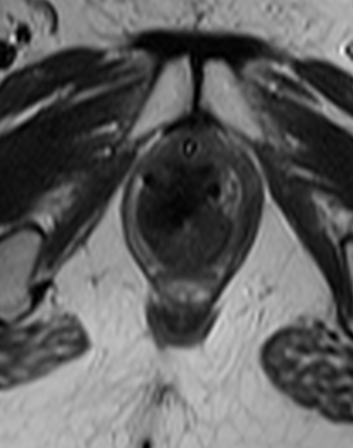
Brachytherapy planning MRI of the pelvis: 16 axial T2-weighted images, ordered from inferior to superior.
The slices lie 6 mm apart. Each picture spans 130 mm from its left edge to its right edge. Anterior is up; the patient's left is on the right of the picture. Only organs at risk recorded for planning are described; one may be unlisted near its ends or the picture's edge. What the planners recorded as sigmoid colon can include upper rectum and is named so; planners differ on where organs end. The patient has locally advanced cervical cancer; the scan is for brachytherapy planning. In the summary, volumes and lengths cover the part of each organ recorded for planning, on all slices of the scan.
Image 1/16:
This slice includes the rectum.
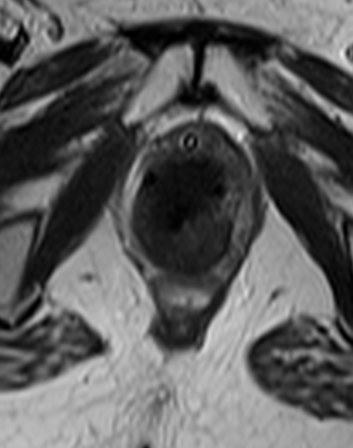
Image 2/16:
This slice includes the rectum.
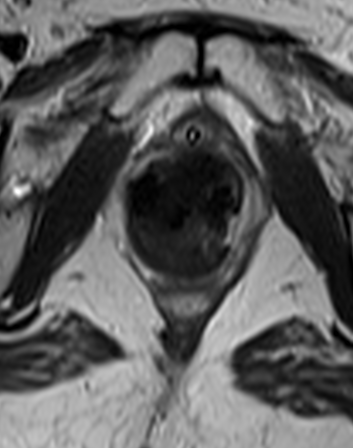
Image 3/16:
Organs at risk on this slice: the rectum.
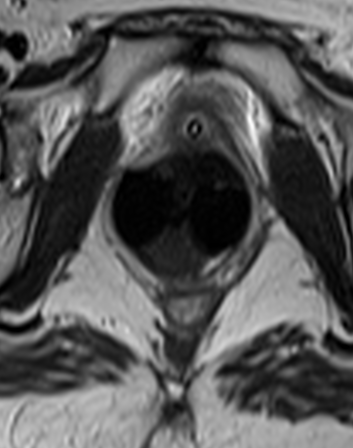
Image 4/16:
This slice includes the rectum. The rectum measures 2.6 x 1.5 cm (width x depth).
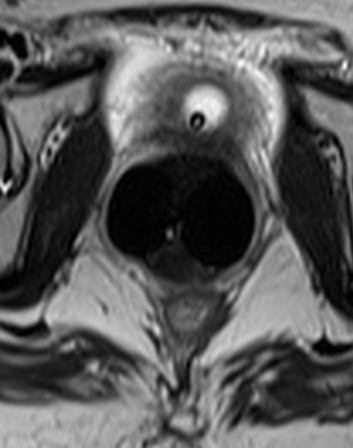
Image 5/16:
Organs at risk on this slice: the bladder and the rectum. The bladder measures 4.0 x 2.8 cm (width x depth). The rectum is 2.2 x 1.8 cm in width and depth here.
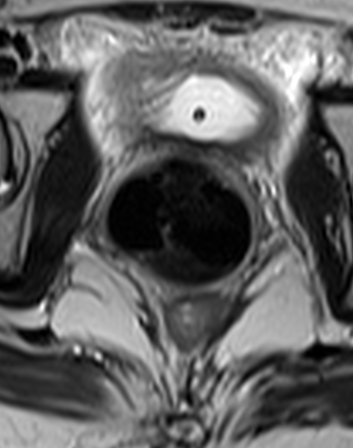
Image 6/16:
This slice includes the bladder and the rectum. The bladder and the rectum lie 56 mm apart at their closest.
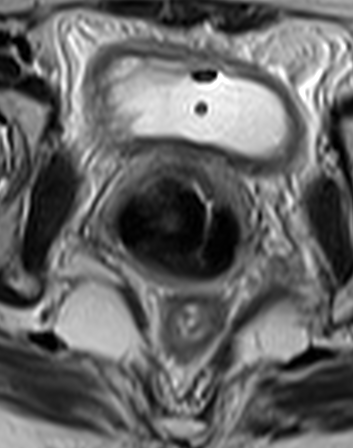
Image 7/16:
Organs at risk on this image: the bladder and the rectum. The bladder and the rectum lie 49 mm apart at their closest.
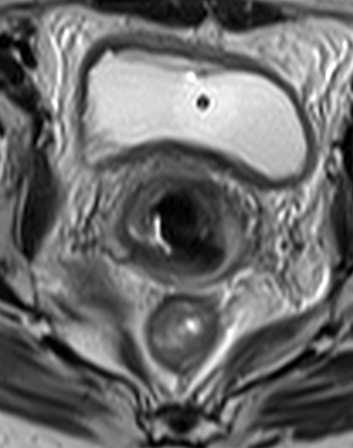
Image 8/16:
This slice includes the bladder and the rectum. The rectum is 2.8 x 3.0 cm in width and depth here. The bladder and the rectum lie 45 mm apart at their closest.
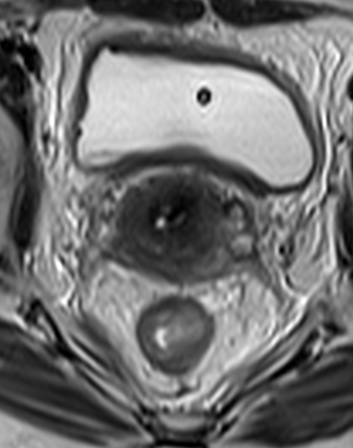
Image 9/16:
Organs at risk on this slice: the bladder and the rectum. The bladder measures 8.9 x 5.8 cm (width x depth). The rectum measures 3.0 x 3.0 cm (width x depth).
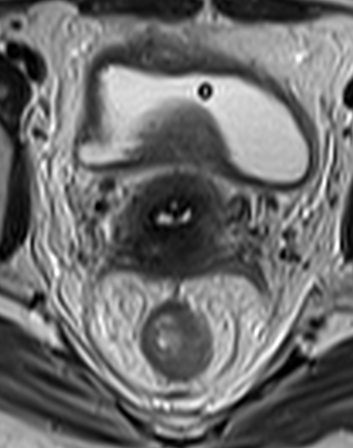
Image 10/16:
Organs at risk on this image: the bladder and the rectum. The rectum is 2.4 x 3.0 cm in width and depth here.
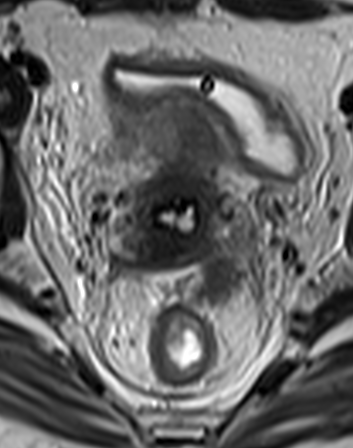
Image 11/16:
Organs at risk on this image: the bladder and the rectum. The bladder measures 7.4 x 4.4 cm (width x depth).
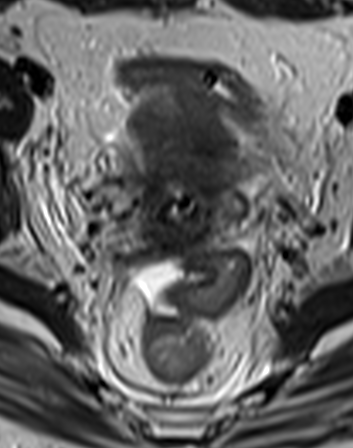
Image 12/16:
Organs at risk on this image: the bladder and the upper rectum/sigmoid colon. The bladder is 5.5 x 2.5 cm in width and depth on this image. The upper rectum/sigmoid colon is seen across the midline.
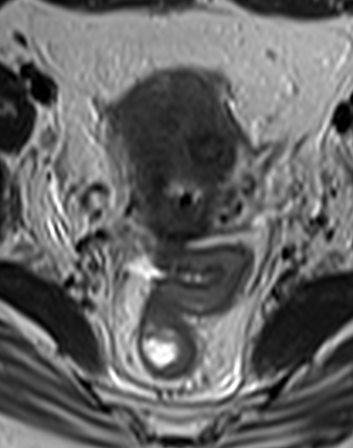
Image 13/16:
Organs at risk on this image: the upper rectum/sigmoid colon. The upper rectum/sigmoid colon lies across the midline.
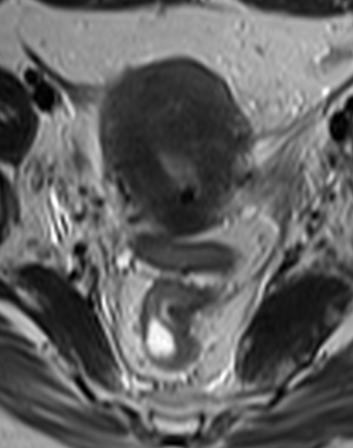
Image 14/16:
Organs at risk on this image: the upper rectum/sigmoid colon. This slice cuts the upper rectum/sigmoid colon in two places.
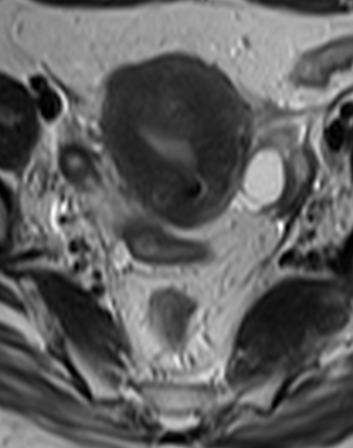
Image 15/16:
Organs at risk on this slice: the upper rectum/sigmoid colon. This slice cuts the upper rectum/sigmoid colon in two places.
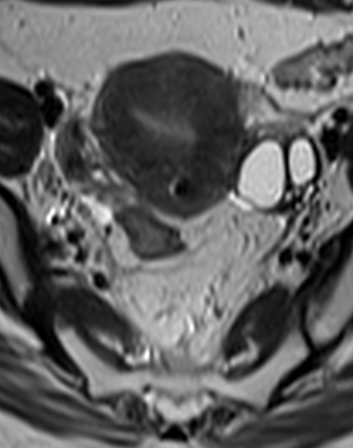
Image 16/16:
This slice includes the upper rectum/sigmoid colon. The upper rectum/sigmoid colon lies to the patient's right of the midline.
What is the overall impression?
- The bladder takes up about 106 mL and is 5.1 cm tall as recorded.
- Rectum, recorded part: about 24 mL over 6.3 cm.
- Upper rectum/sigmoid colon, recorded part: about 28 mL over 3.3 cm in height.
- The rectum is deepest on image 8 (30 mm front to back).